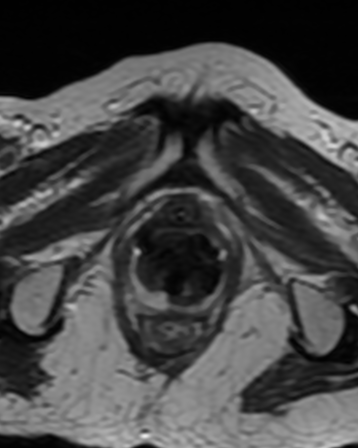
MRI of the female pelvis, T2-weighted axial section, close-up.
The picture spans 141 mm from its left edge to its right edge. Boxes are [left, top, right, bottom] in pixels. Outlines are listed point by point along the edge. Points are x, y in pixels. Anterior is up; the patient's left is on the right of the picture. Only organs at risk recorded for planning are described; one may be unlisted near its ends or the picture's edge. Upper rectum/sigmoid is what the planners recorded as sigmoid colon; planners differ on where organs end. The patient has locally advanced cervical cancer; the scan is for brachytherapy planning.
This slice includes the rectum. The rectum measures 29 x 15 mm (width x depth).
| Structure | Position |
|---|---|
| rectum | box [135, 315, 209, 353] |